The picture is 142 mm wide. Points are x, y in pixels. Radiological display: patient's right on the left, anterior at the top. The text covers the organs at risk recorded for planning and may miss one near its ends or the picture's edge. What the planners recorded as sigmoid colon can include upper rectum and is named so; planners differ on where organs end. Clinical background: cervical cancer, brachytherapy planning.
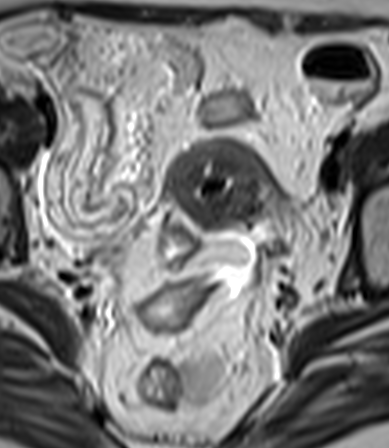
MRI of the female pelvis, axial T2-weighted image, cropped.
Organs at risk on this slice: the upper rectum/sigmoid. The upper rectum/sigmoid appears as two separate parts on this slice.
The upper rectum/sigmoid (part 1) lies at (170, 310).
The upper rectum/sigmoid (part 2) lies at (159, 386).